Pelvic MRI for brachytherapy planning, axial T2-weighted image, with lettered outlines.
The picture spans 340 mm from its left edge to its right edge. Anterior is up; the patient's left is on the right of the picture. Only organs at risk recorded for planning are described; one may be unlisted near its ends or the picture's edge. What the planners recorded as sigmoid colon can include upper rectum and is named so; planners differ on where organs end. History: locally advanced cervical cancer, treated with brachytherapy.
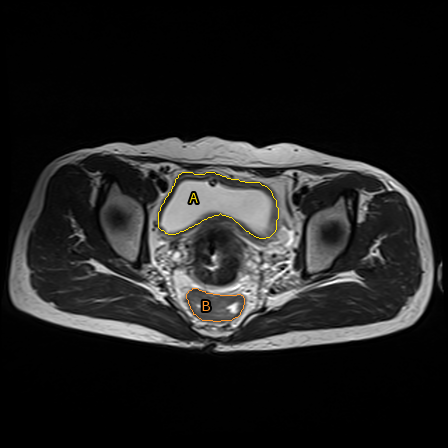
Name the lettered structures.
A: bladder
B: rectum
The slice passes about 2 cm above the center of the femoral heads.